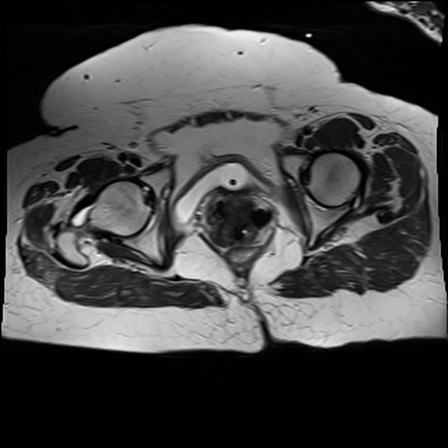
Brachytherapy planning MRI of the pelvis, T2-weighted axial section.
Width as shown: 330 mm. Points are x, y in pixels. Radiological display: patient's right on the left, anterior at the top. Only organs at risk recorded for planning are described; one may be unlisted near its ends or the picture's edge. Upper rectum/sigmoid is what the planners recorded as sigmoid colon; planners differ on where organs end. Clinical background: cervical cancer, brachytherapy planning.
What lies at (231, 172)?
Bladder.
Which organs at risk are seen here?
Organs at risk on this image: the bladder, the rectum and both femoral heads.
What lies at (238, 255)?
Rectum.
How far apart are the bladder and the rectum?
A gap of 37 mm separates the bladder from the rectum on this image.
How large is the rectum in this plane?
The rectum measures 24 x 12 mm (width x depth).
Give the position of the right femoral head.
(119, 209).